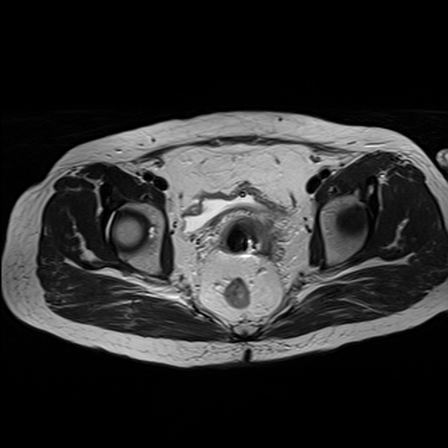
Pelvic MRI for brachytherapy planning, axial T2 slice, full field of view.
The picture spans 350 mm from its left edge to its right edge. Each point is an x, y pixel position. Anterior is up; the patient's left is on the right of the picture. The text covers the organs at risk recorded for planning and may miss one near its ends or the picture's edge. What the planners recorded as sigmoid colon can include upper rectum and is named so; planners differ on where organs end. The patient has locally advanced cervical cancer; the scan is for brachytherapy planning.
The slice passes about 2 cm above the center of the femoral heads. This slice includes the bladder, the rectum and both femoral heads. The bladder measures 81 x 43 mm (width x depth). The rectum is 20 x 23 mm in width and depth here.
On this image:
- Bladder: (212, 206)
- Rectum: (237, 294)
- Right femoral head: (130, 230)
- Left femoral head: (349, 221)